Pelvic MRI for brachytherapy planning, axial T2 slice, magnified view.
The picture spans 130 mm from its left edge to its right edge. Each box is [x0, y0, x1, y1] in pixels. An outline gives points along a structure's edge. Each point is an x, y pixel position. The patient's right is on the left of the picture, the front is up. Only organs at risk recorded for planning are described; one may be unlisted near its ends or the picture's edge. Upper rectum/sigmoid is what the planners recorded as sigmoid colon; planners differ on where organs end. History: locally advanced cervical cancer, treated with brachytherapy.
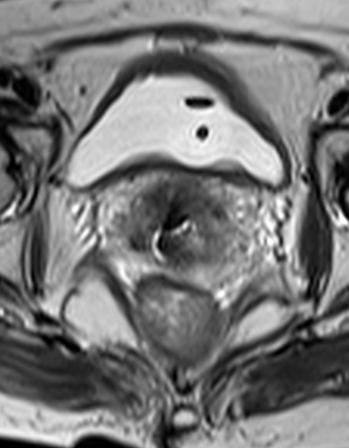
The urinary bladder is 84 x 52 mm in width and depth on this image. The rectum is 32 x 34 mm in width and depth here. The urinary bladder and the rectum lie 38 mm apart at their closest.
The urinary bladder is seen at box [65, 50, 291, 188].
The rectum occupies box [134, 273, 219, 362].